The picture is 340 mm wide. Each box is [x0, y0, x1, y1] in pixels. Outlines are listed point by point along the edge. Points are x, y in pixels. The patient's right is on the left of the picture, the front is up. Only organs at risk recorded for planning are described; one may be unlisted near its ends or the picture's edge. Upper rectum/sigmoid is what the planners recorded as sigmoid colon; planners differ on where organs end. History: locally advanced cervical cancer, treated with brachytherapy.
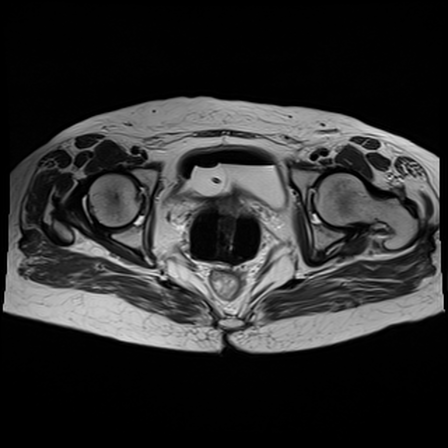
Pelvic MRI for brachytherapy planning, T2-weighted axial section, whole slice.
This image is taken about 0.5 cm below the center of the femoral heads. The urinary bladder measures 97 x 49 mm (width x depth). A gap of 54 mm separates the urinary bladder from the rectum on this image.
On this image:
- Urinary bladder: box [161, 144, 287, 208]
- Rectum: box [210, 269, 240, 300]
- Right femoral head: box [90, 174, 140, 227]